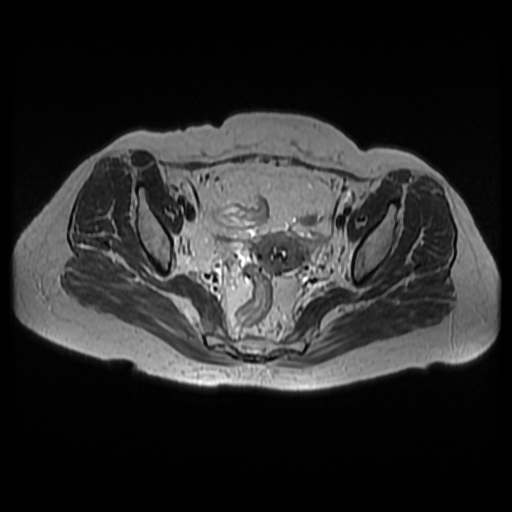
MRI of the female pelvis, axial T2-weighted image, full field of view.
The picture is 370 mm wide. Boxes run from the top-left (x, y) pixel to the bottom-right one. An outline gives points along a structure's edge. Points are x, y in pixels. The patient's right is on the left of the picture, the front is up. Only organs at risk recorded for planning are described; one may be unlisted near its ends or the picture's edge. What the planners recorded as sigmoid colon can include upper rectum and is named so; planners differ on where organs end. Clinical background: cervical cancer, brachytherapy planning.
Level: about 3.5 cm cranial to the center of the femoral heads.
The upper rectum/sigmoid occupies outline 254,264 271,284 271,306 263,318 250,325 242,325 235,320 234,312 253,295 254,286 246,276 245,268.